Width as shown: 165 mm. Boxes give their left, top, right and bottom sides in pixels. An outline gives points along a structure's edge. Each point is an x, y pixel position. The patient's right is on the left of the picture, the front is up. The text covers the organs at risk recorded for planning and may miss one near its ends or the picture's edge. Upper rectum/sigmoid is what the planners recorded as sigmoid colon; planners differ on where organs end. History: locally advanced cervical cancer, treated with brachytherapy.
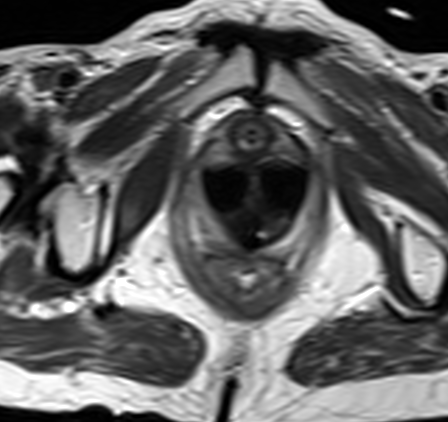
Brachytherapy planning MRI of the pelvis, T2-weighted axial section, cropped.
This slice includes the rectum. The rectum measures 30 x 18 mm (width x depth).
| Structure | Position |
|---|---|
| rectum | outline (211, 258) (272, 261) (280, 269) (283, 292) (272, 303) (244, 303) (205, 269) |